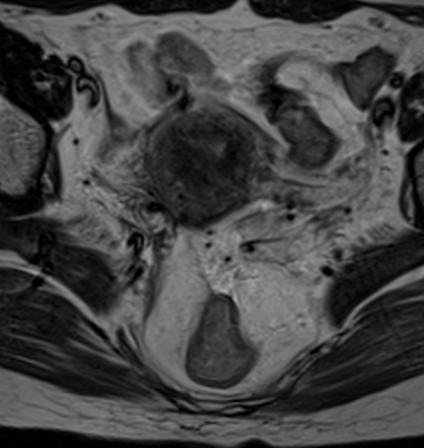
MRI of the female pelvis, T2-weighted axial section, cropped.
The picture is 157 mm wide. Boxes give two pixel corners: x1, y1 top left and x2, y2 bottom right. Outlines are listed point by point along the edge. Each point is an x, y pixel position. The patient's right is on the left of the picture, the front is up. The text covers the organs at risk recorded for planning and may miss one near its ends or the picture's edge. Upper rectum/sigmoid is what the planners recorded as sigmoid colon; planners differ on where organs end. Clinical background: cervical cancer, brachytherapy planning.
Organs at risk on this image: the rectum. The rectum measures 26 x 36 mm (width x depth).
The rectum lies at outline 217,290 239,305 241,334 255,352 252,372 228,385 202,383 186,367 186,336.